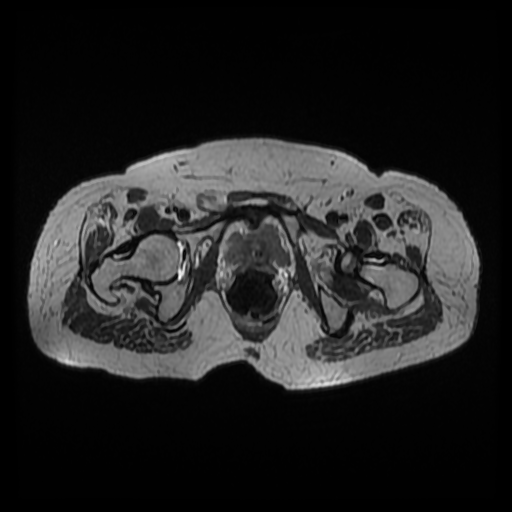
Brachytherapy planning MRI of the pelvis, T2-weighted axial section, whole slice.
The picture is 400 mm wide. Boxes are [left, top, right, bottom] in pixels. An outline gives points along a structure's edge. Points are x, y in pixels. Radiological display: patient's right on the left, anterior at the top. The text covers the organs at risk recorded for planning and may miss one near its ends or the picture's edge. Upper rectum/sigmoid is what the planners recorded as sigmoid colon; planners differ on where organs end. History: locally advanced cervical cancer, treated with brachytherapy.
This image is taken about 1.5 cm below the center of the femoral heads. Organs at risk on this slice: the bladder. The bladder measures 5.4 x 3.2 cm (width x depth).
The bladder lies at box [222, 225, 290, 265].